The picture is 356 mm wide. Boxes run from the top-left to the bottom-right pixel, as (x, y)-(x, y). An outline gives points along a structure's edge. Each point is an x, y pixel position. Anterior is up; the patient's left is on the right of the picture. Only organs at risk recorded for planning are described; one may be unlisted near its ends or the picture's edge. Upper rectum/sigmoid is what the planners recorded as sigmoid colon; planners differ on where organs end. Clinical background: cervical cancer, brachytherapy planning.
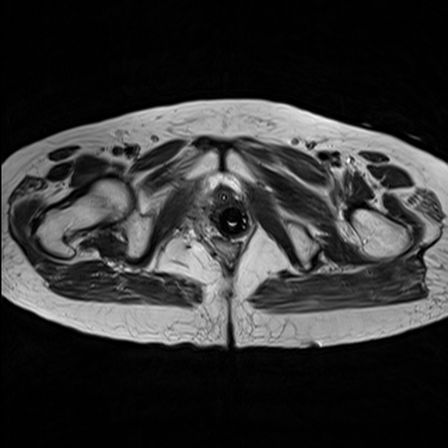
Pelvic MRI for brachytherapy planning, axial T2 slice.
This image is taken about 3.5 cm below the center of the femoral heads. The rectum is 2.4 x 1.8 cm in width and depth here.
[{"name": "rectum", "at": "outline (214, 237) (226, 242) (238, 242) (241, 247) (231, 258) (228, 258) (214, 245) (212, 241)"}]